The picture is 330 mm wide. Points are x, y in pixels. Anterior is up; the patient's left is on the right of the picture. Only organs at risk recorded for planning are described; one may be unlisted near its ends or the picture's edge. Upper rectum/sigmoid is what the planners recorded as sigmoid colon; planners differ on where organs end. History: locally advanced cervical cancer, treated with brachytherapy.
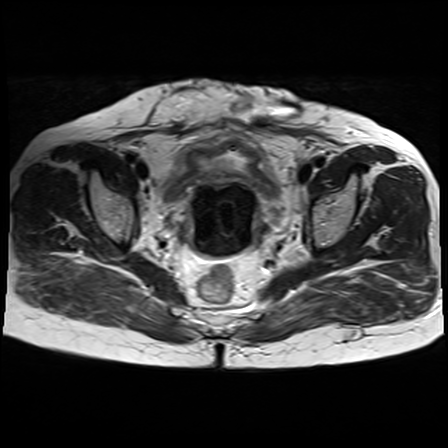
Pelvic MRI for brachytherapy planning, T2-weighted axial section, full field of view.
The slice passes about 3 cm cranial to the center of the femoral heads. The urinary bladder measures 86 x 51 mm (width x depth).
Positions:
- Urinary bladder: (230, 154)
- Rectum: (216, 284)